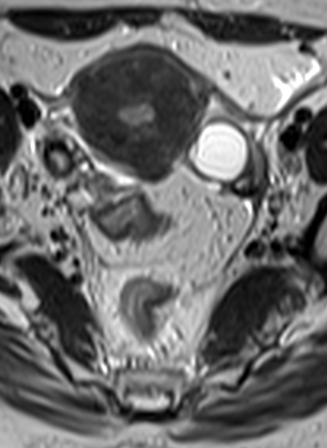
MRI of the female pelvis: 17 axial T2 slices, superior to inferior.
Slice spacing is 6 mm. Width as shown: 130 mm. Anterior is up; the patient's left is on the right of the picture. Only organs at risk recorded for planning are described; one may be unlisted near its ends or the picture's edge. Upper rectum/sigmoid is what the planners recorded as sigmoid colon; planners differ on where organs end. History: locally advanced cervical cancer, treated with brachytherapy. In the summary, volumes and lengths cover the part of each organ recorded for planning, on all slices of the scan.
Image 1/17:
This slice includes the upper rectum/sigmoid colon.
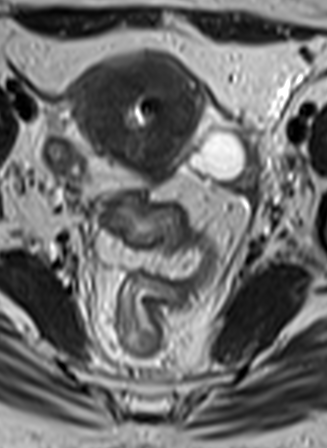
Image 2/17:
This slice includes the upper rectum/sigmoid colon. The upper rectum/sigmoid colon is seen across the midline.
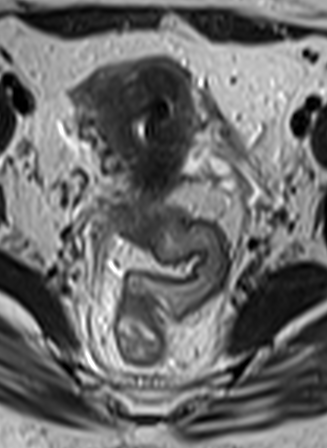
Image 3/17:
This slice includes the upper rectum/sigmoid colon. The upper rectum/sigmoid colon is seen across the midline.
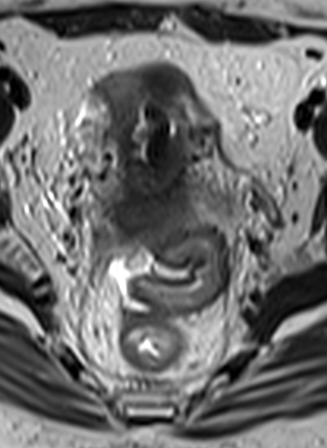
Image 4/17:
This slice includes the upper rectum/sigmoid colon. The upper rectum/sigmoid colon lies across the midline.
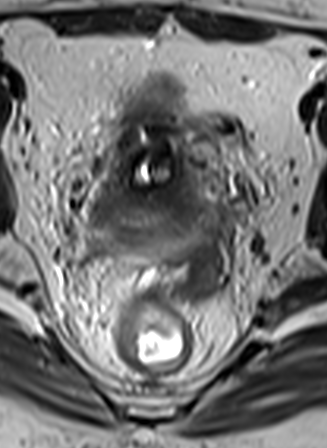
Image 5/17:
This slice includes the bladder and the upper rectum/sigmoid colon. The bladder measures 20 x 14 mm (width x depth). The upper rectum/sigmoid colon is seen across the midline.
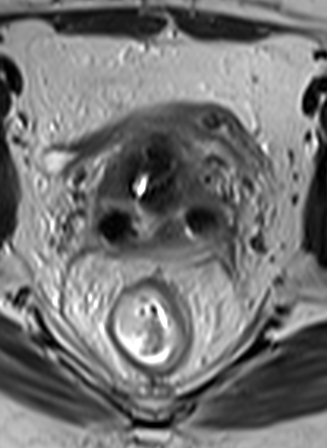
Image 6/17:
Organs at risk on this image: the bladder and the rectum.
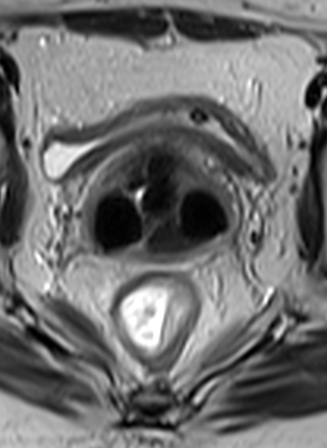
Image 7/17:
This slice includes the bladder and the rectum. The bladder is 92 x 35 mm in width and depth on this image.
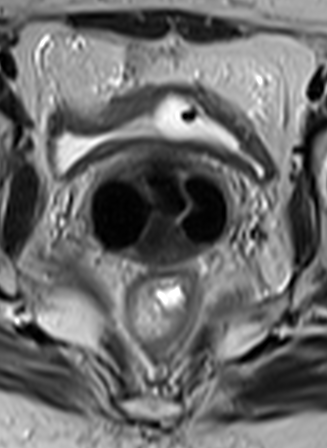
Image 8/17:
Organs at risk on this slice: the bladder and the rectum. The rectum is 29 x 35 mm in width and depth here.
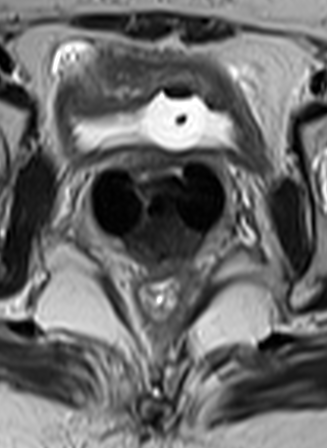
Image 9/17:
Organs at risk on this slice: the bladder and the rectum. The rectum measures 22 x 21 mm (width x depth). A gap of 49 mm separates the bladder from the rectum on this image.
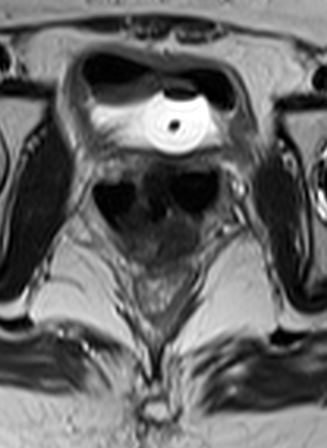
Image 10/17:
Organs at risk on this image: the bladder and the rectum. The rectum measures 24 x 19 mm (width x depth).
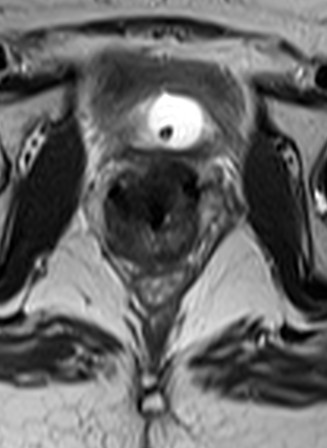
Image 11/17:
Organs at risk on this image: the bladder and the rectum.
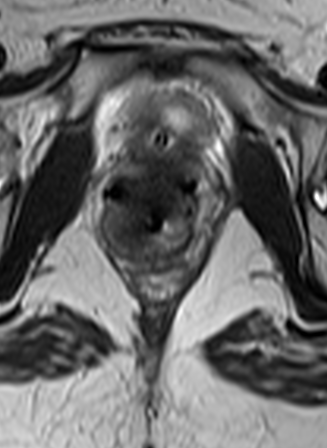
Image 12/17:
Organs at risk on this slice: the bladder and the rectum. The bladder and the rectum lie 49 mm apart at their closest.
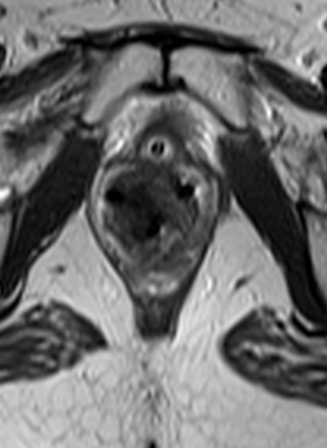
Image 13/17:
Organs at risk on this slice: the rectum.
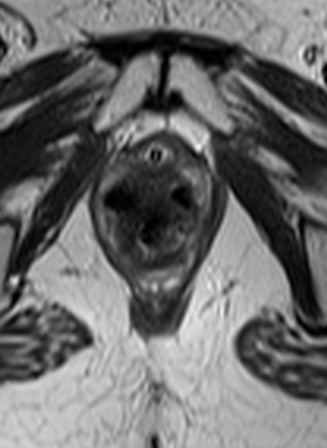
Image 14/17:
This slice includes the rectum.
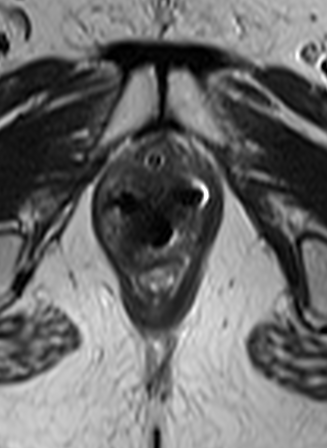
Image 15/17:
Organs at risk on this slice: the rectum.
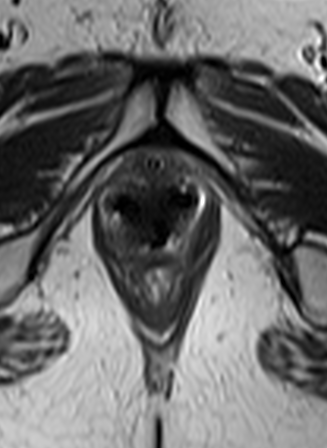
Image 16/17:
Organs at risk on this slice: the rectum.
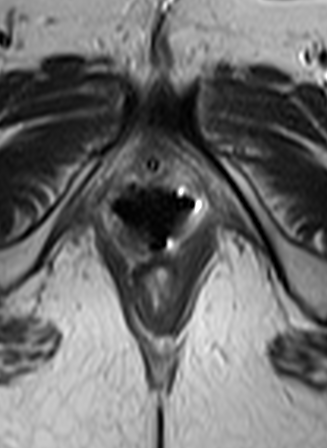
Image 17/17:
This slice includes the rectum. The rectum measures 18 x 24 mm (width x depth).
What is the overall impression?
The bladder takes up about 82 mL and is 5.1 cm tall as recorded. Rectum, recorded part: about 35 mL over 7.5 cm. Upper rectum/sigmoid colon, recorded part: about 33 mL over 2.7 cm in height. The rectum is deepest on image 7 (39 mm front to back).